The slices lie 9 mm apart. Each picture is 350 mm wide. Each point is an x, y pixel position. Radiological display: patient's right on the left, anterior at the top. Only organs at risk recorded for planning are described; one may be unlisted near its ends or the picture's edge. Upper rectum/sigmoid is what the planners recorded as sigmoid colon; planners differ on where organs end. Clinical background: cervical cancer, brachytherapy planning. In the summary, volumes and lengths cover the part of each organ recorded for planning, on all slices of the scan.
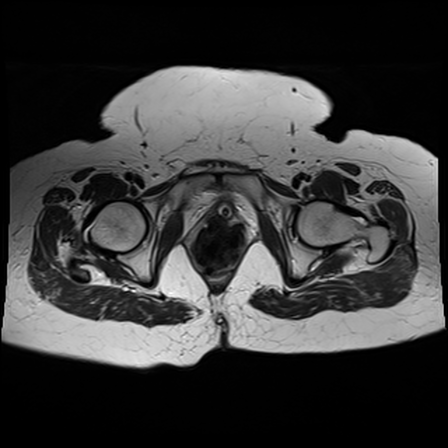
Pelvic MRI: 9 axial T2-weighted images, ordered from inferior to superior.
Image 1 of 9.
Level: about 1 cm below the center of the femoral heads. Points: right femoral head (121, 226).
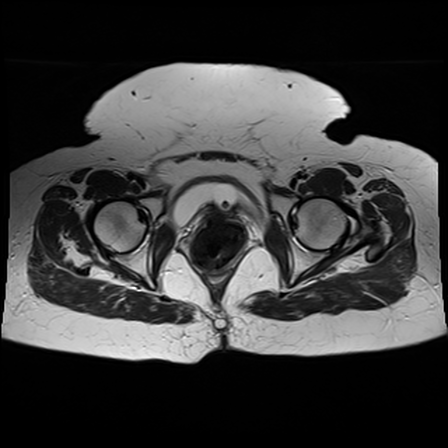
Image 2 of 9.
The slice passes near the widest part of the femoral heads. Points: urinary bladder (223, 192), rectum (216, 279), right femoral head (116, 224), left femoral head (319, 223). In this plane the right femoral head is 41 mm across and the left 43 mm.
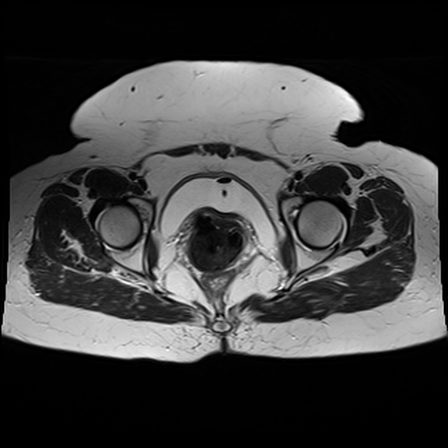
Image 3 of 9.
Level: about 1 cm above the center of the femoral heads. Points: urinary bladder (219, 191), rectum (216, 284), right femoral head (119, 228), left femoral head (319, 221).
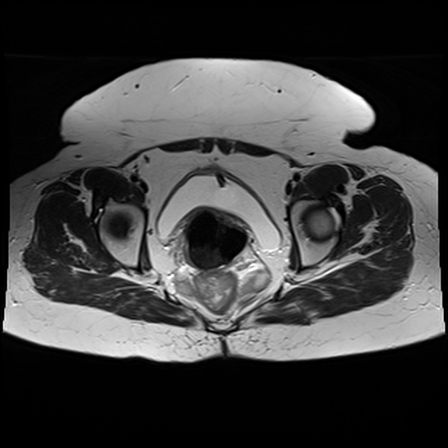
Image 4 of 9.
This image is taken about 2 cm above the center of the femoral heads. Points: urinary bladder (206, 185), rectum (216, 289), left femoral head (319, 223).
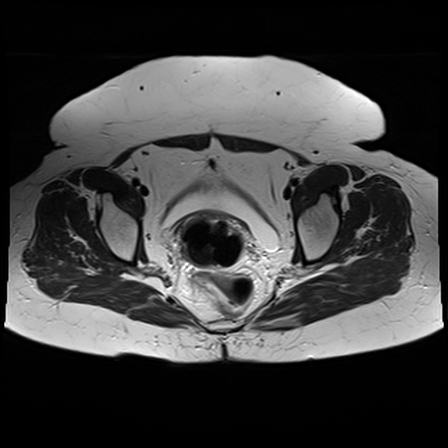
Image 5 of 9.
Level: about 3 cm above the center of the femoral heads. Points: urinary bladder (216, 191), rectum (234, 293).
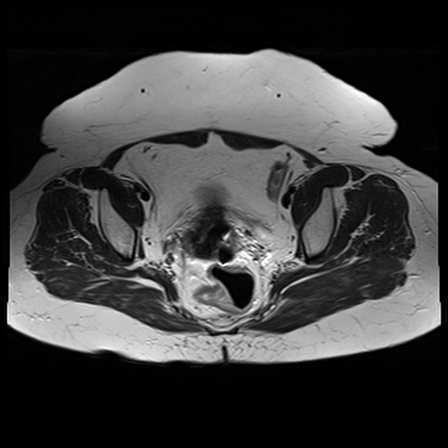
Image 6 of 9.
Level: about 4 cm cranial to the center of the femoral heads. Points: urinary bladder (261, 228), rectum (230, 289).
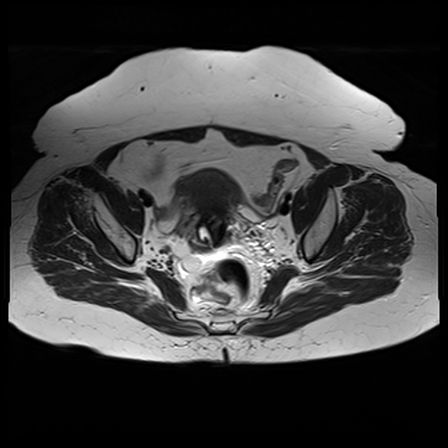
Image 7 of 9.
This image is taken about 4.5 cm above the center of the femoral heads. Points: rectum (224, 287).
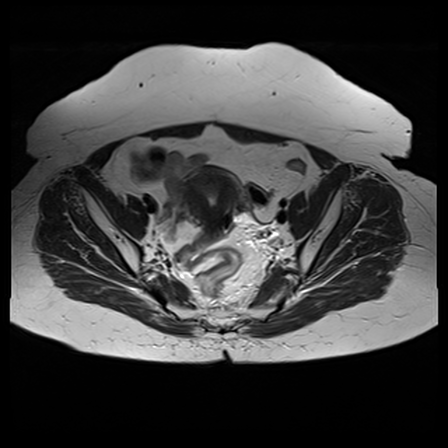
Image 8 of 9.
The slice passes about 5.5 cm cranial to the center of the femoral heads. Points: upper rectum/sigmoid (216, 273). The upper rectum/sigmoid is seen across the midline.
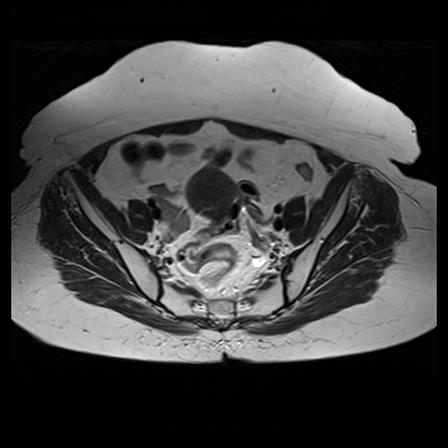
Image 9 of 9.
The slice passes about 6.5 cm cranial to the center of the femoral heads. Points: upper rectum/sigmoid (191, 262). The upper rectum/sigmoid is seen across the midline.
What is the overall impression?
- Urinary bladder, as recorded: about 96 mL, 4.5 cm tall.
- Rectum, recorded part: about 47 mL over 5.1 cm.
- Upper rectum/sigmoid, recorded part: about 20 mL over 2.1 cm in height.
- The rectum is deepest on image 7 (44 mm front to back).
- The femoral heads are widest near image 2.